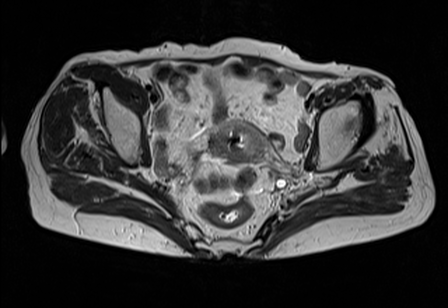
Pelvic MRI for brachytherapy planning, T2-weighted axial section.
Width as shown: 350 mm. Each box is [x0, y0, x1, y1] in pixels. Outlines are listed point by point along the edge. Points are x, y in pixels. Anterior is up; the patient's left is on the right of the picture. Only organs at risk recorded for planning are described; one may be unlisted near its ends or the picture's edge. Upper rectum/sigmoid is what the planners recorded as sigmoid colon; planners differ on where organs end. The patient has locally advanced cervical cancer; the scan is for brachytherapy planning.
Level: about 3 cm above the center of the femoral heads. Organs at risk on this image: the upper rectum/sigmoid colon. The upper rectum/sigmoid colon lies across the midline.
[{"name": "upper rectum/sigmoid colon", "at": "box [196, 168, 255, 227]"}]